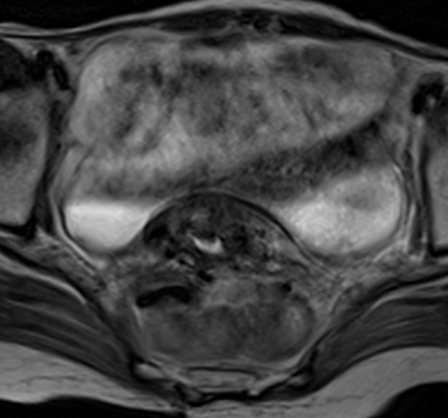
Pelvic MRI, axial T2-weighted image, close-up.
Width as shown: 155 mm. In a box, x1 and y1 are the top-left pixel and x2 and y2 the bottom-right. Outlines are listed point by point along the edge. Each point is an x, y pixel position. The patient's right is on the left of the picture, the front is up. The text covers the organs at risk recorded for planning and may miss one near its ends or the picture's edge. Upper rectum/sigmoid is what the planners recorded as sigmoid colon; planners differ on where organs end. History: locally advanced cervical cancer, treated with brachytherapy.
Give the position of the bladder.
Outline 377,159 403,166 403,214 389,235 346,256 296,244 266,211 228,192 171,202 117,249 83,244 62,221 72,190 133,197 233,180 275,202 325,178 365,171.
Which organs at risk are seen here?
Organs at risk on this image: the bladder and the upper rectum/sigmoid colon.
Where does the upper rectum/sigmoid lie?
The upper rectum/sigmoid colon lies across the midline.
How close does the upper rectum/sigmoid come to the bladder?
The upper rectum/sigmoid colon comes within 9 mm of the bladder.
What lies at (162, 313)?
Upper rectum/sigmoid colon.